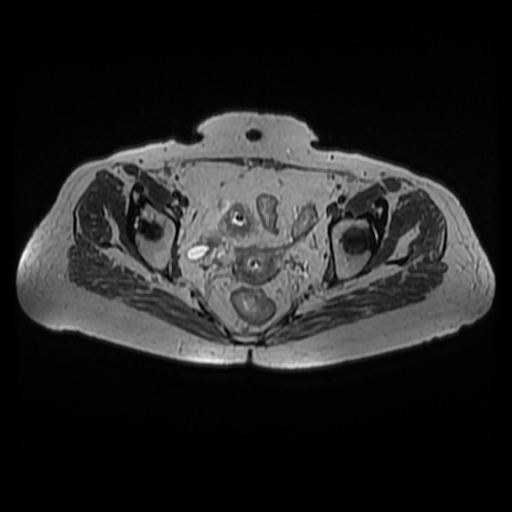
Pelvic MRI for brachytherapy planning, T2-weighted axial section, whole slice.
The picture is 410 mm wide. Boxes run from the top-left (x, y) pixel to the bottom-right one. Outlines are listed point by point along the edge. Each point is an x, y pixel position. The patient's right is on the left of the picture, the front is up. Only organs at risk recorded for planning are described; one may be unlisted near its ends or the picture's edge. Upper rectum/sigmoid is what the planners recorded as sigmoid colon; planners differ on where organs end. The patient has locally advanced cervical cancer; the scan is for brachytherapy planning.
Level: about 2 cm cranial to the center of the femoral heads. Organs at risk on this slice: the urinary bladder and the rectum. The rectum is 37 x 30 mm in width and depth here.
Structures:
- Urinary bladder: outline 236,202 242,202 251,213 251,227 249,231 247,233 224,236 202,256 197,259 190,259 187,256 188,249 197,243 205,233 212,230
- Rectum: outline 241,287 261,289 266,293 275,305 269,318 261,323 253,323 240,316 230,299 230,293